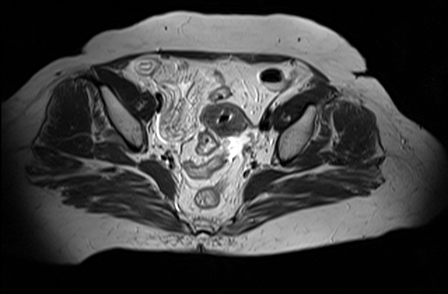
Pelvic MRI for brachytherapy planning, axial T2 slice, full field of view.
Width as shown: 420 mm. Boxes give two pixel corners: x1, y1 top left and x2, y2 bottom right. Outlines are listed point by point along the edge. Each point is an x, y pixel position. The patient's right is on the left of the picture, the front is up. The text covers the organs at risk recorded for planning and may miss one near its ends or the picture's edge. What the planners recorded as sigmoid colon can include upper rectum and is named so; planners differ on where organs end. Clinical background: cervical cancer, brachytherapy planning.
The slice passes about 4 cm cranial to the center of the femoral heads. The upper rectum/sigmoid colon appears as two separate parts on this slice.
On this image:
- Upper rectum/sigmoid colon (part 1): outline 216,157 221,157 224,161 209,175 203,178 193,177 184,168 184,164 186,161 189,161 195,167 200,167
- Upper rectum/sigmoid colon (part 2): outline 219,179 226,182 226,186 219,195 219,203 216,206 200,206 195,200 195,195 202,188 212,188